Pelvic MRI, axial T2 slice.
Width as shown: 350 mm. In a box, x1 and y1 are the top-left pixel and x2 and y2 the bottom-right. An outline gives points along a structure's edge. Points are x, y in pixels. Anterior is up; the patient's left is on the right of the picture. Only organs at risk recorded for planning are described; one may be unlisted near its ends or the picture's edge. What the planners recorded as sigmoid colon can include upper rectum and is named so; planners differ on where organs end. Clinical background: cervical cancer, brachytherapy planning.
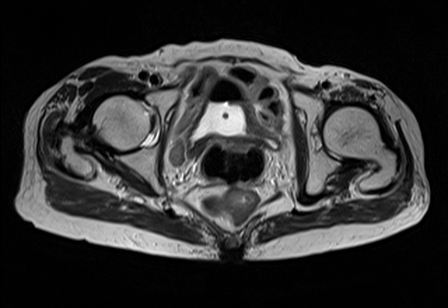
This image is taken near the widest part of the femoral heads. Organs at risk on this slice: the bladder, the rectum and the right femoral head. The bladder and the rectum lie 33 mm apart at their closest.
Bladder: outline 220,79 233,81 245,91 254,105 256,121 279,137 276,147 248,137 216,135 210,136 193,156 188,154 189,132 209,98 212,86.
Rectum: outline 230,188 256,192 256,205 238,226 233,226 214,213 207,213 202,206 203,198 226,193.
The right femoral head occupies outline 118,95 140,100 151,115 147,133 136,147 128,151 107,144 94,128 97,109 108,97.